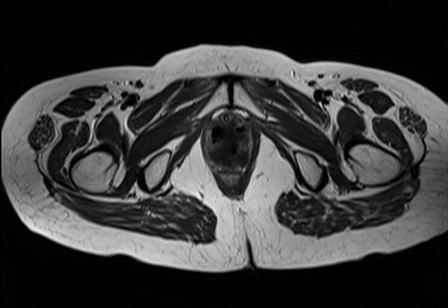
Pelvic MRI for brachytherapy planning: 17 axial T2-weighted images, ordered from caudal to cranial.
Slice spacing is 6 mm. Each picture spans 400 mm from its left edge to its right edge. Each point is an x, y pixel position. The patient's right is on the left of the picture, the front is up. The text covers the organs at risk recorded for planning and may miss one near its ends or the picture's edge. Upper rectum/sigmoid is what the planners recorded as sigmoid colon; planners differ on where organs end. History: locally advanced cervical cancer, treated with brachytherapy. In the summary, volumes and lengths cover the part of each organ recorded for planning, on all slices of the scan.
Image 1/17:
This image is taken about 4 cm below the center of the femoral heads. Points: rectum (231, 179).
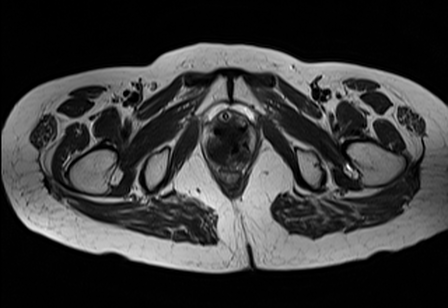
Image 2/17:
This image is taken about 3.5 cm caudal to the center of the femoral heads. Points: rectum (231, 178).
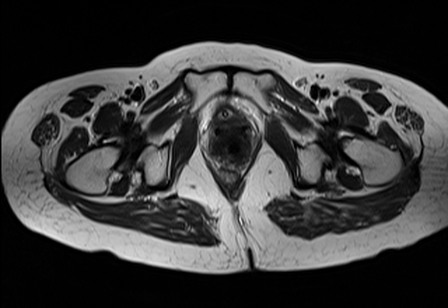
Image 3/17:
Level: about 3 cm caudal to the center of the femoral heads. Points: rectum (228, 178). The rectum is 20 x 19 mm in width and depth here.
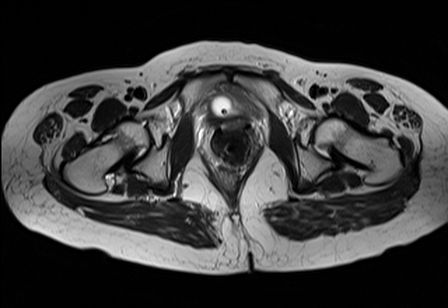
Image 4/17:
The slice passes about 2 cm caudal to the center of the femoral heads. Points: bladder (224, 102), rectum (228, 178).
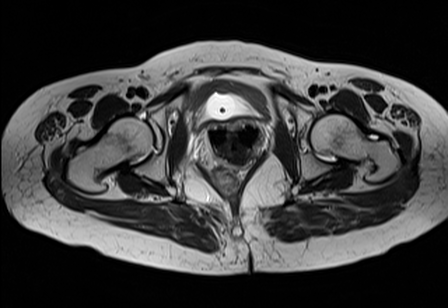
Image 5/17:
Level: about 1.5 cm below the center of the femoral heads. Points: bladder (214, 101), rectum (224, 181). The bladder is 71 x 46 mm in width and depth on this image. The bladder and the rectum lie 36 mm apart at their closest.
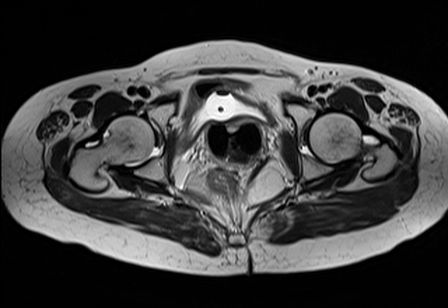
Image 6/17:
Level: about 1 cm caudal to the center of the femoral heads. Points: bladder (209, 98), rectum (226, 182).
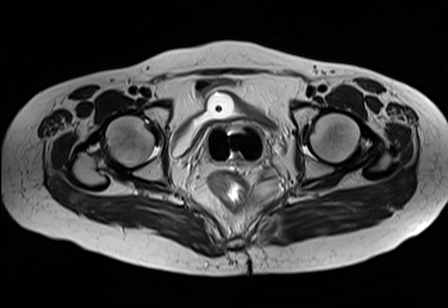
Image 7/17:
Level: near the center of the femoral heads. Points: bladder (220, 104), rectum (231, 186), left femoral head (335, 136). The bladder is 96 x 70 mm in width and depth on this image. The rectum measures 41 x 41 mm (width x depth).
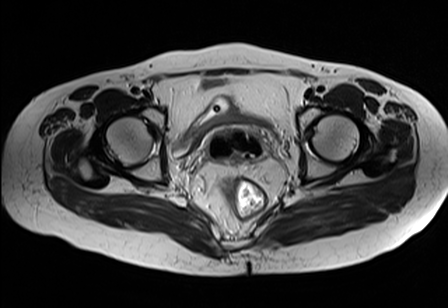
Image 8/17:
This image is taken near the widest part of the femoral heads. Points: bladder (223, 111), rectum (245, 196), right femoral head (130, 139), left femoral head (336, 136). In this plane the right femoral head is 44 mm across and the left 44 mm.
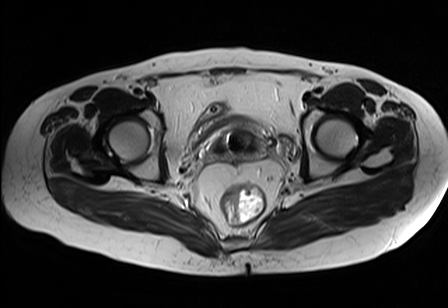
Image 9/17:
Level: about 1 cm above the center of the femoral heads. Points: bladder (part 1) (237, 118), bladder (part 2) (216, 108), rectum (241, 205), right femoral head (129, 140), left femoral head (336, 136). The bladder appears as two separate parts on this slice.
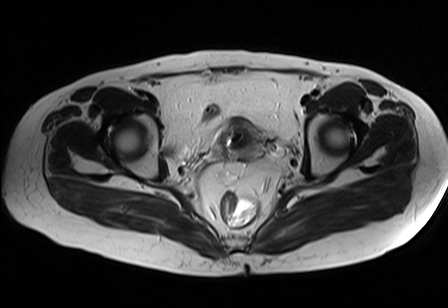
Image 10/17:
This image is taken about 1.5 cm cranial to the center of the femoral heads. Points: bladder (212, 109), rectum (237, 210), right femoral head (128, 140), left femoral head (335, 136).
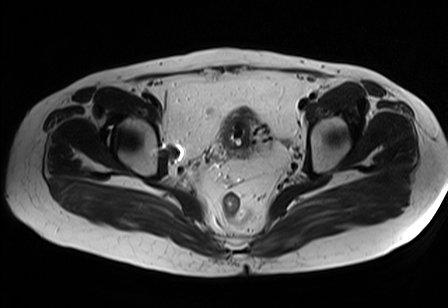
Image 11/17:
Level: about 2 cm above the center of the femoral heads. Points: bladder (209, 109), rectum (231, 202).
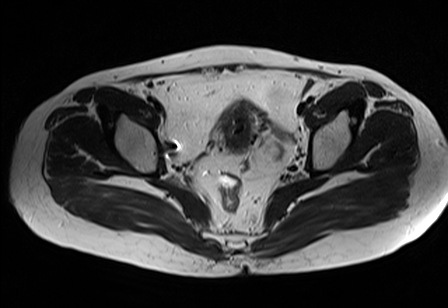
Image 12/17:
Level: about 2.5 cm above the center of the femoral heads. Points: rectum (228, 185).
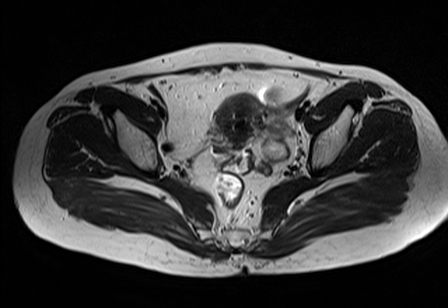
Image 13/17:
This image is taken about 3 cm above the center of the femoral heads. Points: upper rectum/sigmoid (228, 181). The upper rectum/sigmoid lies across the midline.
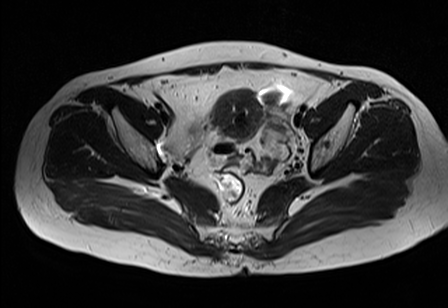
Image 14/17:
This image is taken about 4 cm cranial to the center of the femoral heads. Points: upper rectum/sigmoid (221, 157). The upper rectum/sigmoid is seen across the midline.
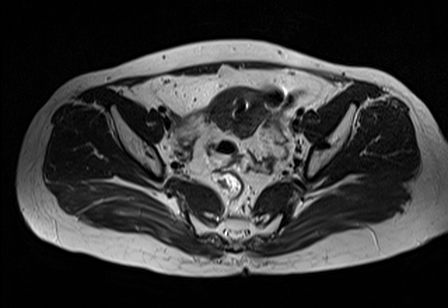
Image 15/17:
Level: about 4.5 cm above the center of the femoral heads. Points: upper rectum/sigmoid (221, 153).
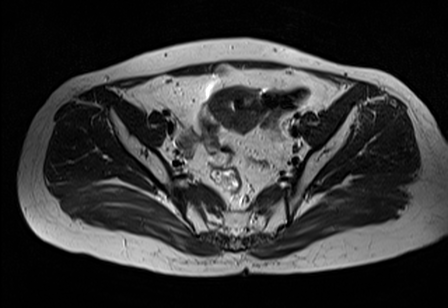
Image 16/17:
The slice passes about 5 cm cranial to the center of the femoral heads. Points: upper rectum/sigmoid (228, 179).
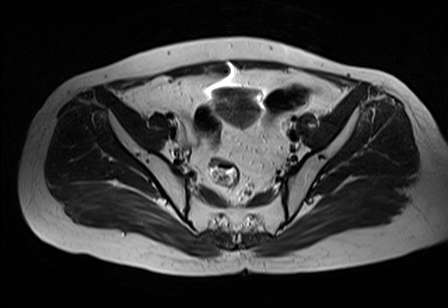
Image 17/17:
This image is taken about 5.5 cm cranial to the center of the femoral heads. Points: upper rectum/sigmoid (224, 172).
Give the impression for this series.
Bladder, as recorded: about 67 mL, 4.5 cm tall. Rectum, recorded part: about 48 mL over 7.2 cm. Upper rectum/sigmoid, recorded part: about 39 mL over 2.7 cm in height. The rectum is deepest on image 7 (41 mm front to back). The femoral heads are widest near image 8.